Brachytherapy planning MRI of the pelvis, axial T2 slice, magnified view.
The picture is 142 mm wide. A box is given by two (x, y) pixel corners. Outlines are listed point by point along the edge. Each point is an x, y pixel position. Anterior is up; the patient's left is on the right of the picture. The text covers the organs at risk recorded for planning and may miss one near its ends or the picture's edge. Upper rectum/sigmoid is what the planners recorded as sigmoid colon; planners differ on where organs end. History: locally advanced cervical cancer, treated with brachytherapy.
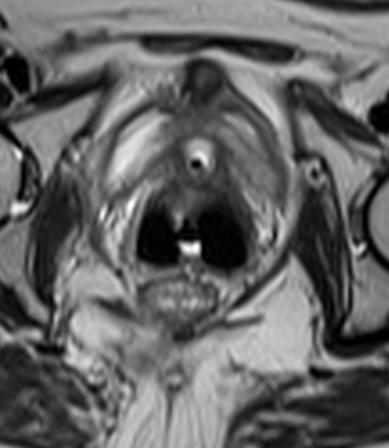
Organs at risk on this slice: the urinary bladder and the rectum. The urinary bladder measures 6.8 x 4.9 cm (width x depth). The rectum measures 2.8 x 2.0 cm (width x depth). A gap of 32 mm separates the urinary bladder from the rectum on this image.
[{"name": "urinary bladder", "at": "outline (199, 70) (228, 73) (253, 102) (281, 145) (289, 188) (274, 195) (224, 138) (199, 131) (166, 149) (127, 195) (113, 199) (105, 192) (105, 159) (116, 134) (138, 113) (174, 102)"}, {"name": "rectum", "at": "box (144, 276)-(218, 329)"}]